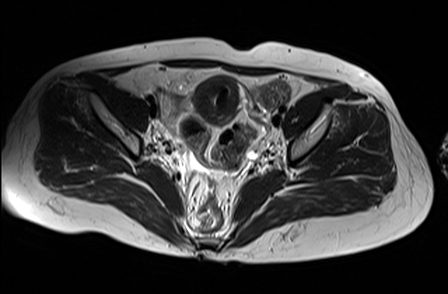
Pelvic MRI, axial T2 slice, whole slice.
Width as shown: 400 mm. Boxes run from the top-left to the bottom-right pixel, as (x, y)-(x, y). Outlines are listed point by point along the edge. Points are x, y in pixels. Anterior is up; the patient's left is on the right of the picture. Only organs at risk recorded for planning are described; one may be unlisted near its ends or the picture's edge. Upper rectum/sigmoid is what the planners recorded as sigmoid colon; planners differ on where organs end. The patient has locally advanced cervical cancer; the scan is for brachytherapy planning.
This image is taken about 4.5 cm above the center of the femoral heads.
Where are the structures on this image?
The upper rectum/sigmoid occupies box (188, 169)-(224, 234).